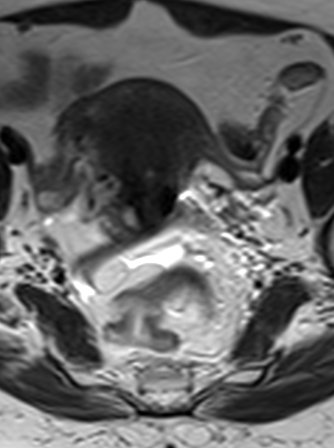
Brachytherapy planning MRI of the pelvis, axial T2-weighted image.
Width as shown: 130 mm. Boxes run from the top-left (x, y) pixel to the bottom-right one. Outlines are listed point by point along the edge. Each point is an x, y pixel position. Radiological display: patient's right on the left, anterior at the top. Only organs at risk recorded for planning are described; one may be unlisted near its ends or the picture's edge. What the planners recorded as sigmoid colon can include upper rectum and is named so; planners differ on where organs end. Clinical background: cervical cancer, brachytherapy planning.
This slice includes the rectum. The rectum is 44 x 32 mm in width and depth here.
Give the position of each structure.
The rectum occupies box (101, 267) to (213, 348).